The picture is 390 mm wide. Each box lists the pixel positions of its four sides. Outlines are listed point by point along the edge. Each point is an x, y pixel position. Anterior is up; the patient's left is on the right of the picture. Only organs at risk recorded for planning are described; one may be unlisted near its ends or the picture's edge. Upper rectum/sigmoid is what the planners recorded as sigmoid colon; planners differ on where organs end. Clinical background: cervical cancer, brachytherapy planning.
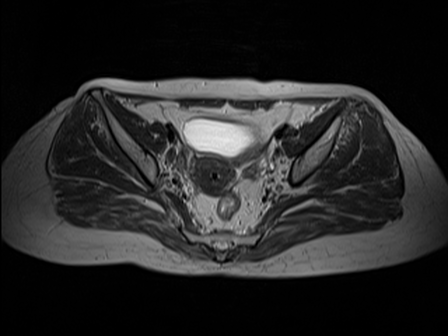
Pelvic MRI, axial T2 slice.
Level: about 5 cm cranial to the center of the femoral heads. This slice includes the urinary bladder and the rectum. The urinary bladder measures 6.6 x 3.8 cm (width x depth).
Urinary bladder: outline (192, 116) (210, 116) (245, 122) (258, 130) (258, 140) (254, 146) (248, 147) (235, 158) (224, 157) (205, 150) (196, 150) (184, 137) (184, 121).
The rectum is seen at outline (227, 195) (235, 196) (238, 199) (238, 207) (230, 219) (223, 219) (219, 214) (217, 205).